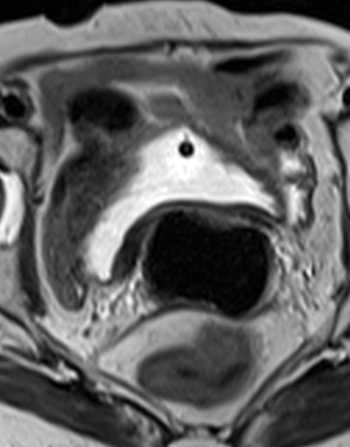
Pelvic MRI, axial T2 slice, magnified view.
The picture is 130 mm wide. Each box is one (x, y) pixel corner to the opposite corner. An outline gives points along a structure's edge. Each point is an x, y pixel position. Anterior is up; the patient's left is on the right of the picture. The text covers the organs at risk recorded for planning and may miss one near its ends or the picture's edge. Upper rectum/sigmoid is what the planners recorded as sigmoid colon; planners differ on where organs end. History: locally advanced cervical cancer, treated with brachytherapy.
This slice includes the bladder and the rectum. The bladder measures 78 x 70 mm (width x depth). A gap of 31 mm separates the bladder from the rectum on this image.
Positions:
- Bladder: outline 157,96 182,107 193,126 254,165 279,193 282,207 274,212 254,204 174,199 157,212 132,263 112,282 98,282 79,271 73,251 112,196 126,154 154,123 151,101
- Rectum: outline 204,321 257,338 249,380 226,399 179,399 148,385 140,377 143,366 157,352 190,346